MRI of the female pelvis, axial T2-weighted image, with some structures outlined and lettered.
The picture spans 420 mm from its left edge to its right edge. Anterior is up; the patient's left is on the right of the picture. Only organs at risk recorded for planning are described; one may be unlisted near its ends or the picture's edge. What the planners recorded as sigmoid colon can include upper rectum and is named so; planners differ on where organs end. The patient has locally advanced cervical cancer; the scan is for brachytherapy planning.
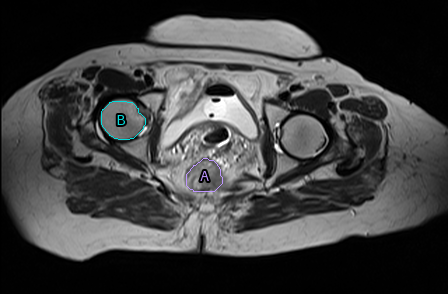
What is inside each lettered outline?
A: rectum
B: right femoral head
Level: near the widest part of the femoral heads. The bladder is 93 x 64 mm in width and depth on this image. The rectum is 34 x 32 mm in width and depth here.